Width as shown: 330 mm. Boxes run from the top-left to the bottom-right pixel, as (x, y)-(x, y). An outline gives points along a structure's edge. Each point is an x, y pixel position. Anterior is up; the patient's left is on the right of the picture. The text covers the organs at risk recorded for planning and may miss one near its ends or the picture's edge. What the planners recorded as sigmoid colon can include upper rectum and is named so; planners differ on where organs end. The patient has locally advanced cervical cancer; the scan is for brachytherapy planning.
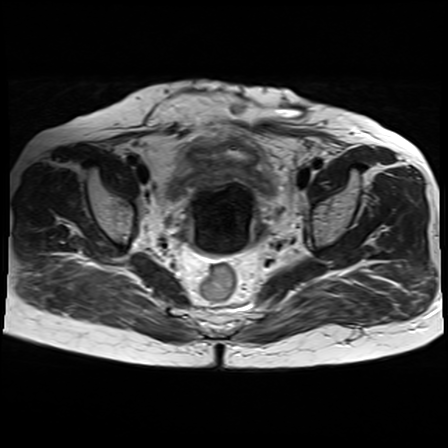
MRI of the female pelvis, axial T2-weighted image, whole slice.
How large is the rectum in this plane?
The rectum is 2.7 x 2.8 cm in width and depth here.
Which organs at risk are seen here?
This slice includes the urinary bladder and the rectum.
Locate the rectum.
Box (200, 263)-(236, 300).
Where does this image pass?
The slice passes about 3 cm cranial to the center of the femoral heads.
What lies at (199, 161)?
Urinary bladder.